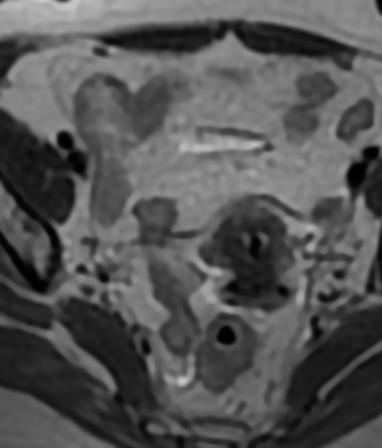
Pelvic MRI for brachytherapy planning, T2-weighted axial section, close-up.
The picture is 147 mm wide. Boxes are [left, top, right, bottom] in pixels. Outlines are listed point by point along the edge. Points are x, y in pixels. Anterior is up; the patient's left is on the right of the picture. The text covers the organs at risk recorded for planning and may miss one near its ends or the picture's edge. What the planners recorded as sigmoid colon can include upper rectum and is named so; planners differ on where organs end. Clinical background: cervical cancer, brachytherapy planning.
This slice includes the upper rectum/sigmoid colon. The upper rectum/sigmoid colon is seen across the midline.
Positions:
- Upper rectum/sigmoid colon: outline 153,198 172,202 172,241 196,273 196,282 188,290 196,324 204,330 216,316 237,314 257,333 253,359 225,387 208,387 204,383 194,343 178,355 165,341 172,316 151,292 149,267 135,216 135,206